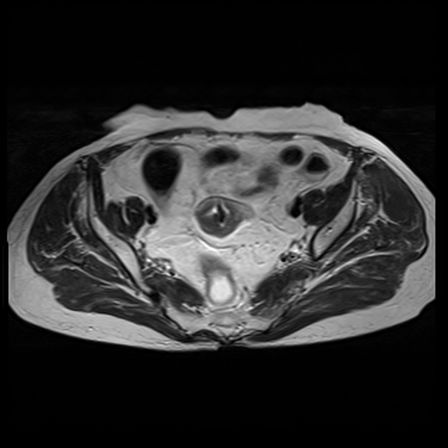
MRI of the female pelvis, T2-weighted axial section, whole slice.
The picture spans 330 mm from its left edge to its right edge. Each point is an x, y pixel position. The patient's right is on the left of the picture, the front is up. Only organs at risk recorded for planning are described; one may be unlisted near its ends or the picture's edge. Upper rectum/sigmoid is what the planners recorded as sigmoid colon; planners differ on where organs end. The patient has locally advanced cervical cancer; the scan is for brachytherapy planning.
The slice passes about 5 cm above the center of the femoral heads.
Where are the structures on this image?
The upper rectum/sigmoid lies at (220, 287).